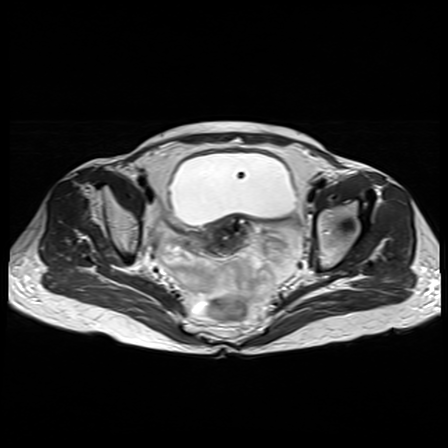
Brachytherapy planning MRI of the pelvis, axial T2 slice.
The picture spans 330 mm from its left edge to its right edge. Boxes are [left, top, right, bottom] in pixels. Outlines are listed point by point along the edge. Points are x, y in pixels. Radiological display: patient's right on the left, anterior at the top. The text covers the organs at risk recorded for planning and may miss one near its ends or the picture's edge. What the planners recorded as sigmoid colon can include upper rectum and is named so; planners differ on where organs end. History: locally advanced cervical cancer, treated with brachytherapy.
This image is taken about 3 cm above the center of the femoral heads. The urinary bladder measures 97 x 57 mm (width x depth). The upper rectum/sigmoid lies across the midline. The upper rectum/sigmoid comes within 6 mm of the urinary bladder.
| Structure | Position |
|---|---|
| urinary bladder | outline 221,149 268,150 282,158 290,170 296,189 293,210 272,220 235,213 200,224 186,224 178,220 165,200 165,184 170,174 184,160 199,151 |
| upper rectum/sigmoid | outline 265,228 284,241 287,265 276,280 258,293 245,317 235,322 209,319 203,314 203,307 210,296 196,289 185,289 161,265 160,248 167,240 178,241 202,258 214,259 249,251 261,240 |